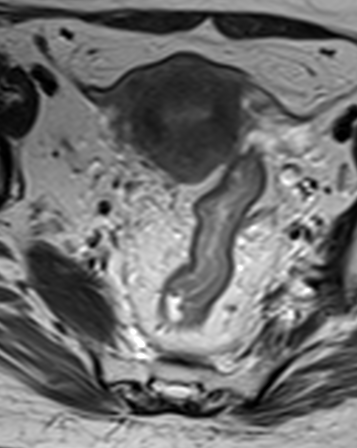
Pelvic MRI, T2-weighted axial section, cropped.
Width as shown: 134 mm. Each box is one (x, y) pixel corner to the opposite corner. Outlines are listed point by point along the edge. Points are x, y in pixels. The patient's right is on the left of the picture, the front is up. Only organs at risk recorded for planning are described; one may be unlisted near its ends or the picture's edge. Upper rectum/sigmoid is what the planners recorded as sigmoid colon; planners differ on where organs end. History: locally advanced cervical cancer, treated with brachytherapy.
The upper rectum/sigmoid lies across the midline.
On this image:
- Upper rectum/sigmoid: outline 246,151 261,156 263,190 241,215 230,246 230,275 201,320 193,326 170,323 159,314 159,297 196,238 193,213